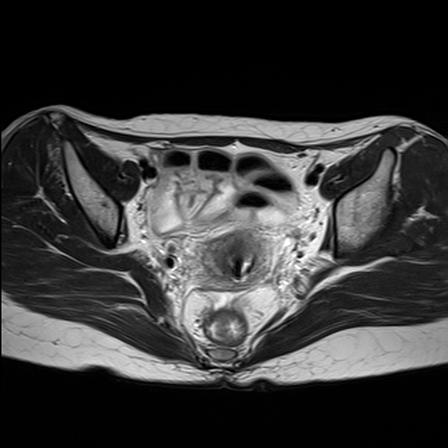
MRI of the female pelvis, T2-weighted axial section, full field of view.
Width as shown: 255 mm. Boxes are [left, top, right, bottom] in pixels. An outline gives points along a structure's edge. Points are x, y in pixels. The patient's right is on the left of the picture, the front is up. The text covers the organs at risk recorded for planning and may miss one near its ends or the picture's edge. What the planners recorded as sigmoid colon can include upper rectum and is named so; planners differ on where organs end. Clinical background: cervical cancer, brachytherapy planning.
This image is taken about 3 cm cranial to the center of the femoral heads. The rectum measures 2.6 x 2.0 cm (width x depth).
Rectum: box [202, 309, 245, 343].